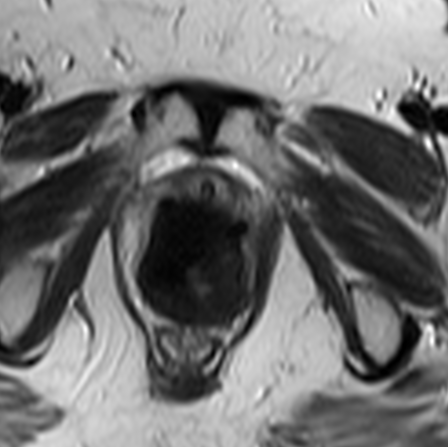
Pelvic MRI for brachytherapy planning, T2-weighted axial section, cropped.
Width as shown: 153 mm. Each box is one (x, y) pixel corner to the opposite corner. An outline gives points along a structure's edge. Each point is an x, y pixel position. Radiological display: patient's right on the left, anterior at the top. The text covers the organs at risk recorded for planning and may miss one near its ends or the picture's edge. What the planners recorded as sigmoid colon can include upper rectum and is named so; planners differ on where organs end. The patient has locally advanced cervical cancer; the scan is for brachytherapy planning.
Organs at risk on this slice: the rectum. The rectum measures 1.8 x 1.4 cm (width x depth).
[{"name": "rectum", "at": "outline 169,330 180,337 202,337 209,344 209,352 195,366 184,366 162,344 162,337"}]